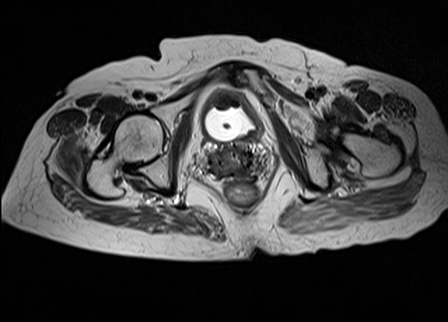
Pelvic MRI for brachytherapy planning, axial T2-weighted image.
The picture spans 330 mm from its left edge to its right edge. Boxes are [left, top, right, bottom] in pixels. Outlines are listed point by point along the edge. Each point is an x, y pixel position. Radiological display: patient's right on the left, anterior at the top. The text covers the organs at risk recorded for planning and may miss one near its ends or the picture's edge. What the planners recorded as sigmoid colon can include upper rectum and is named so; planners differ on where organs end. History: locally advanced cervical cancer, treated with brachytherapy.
This image is taken about 2 cm caudal to the center of the femoral heads. The bladder measures 4.6 x 3.9 cm (width x depth). The rectum is 2.5 x 2.0 cm in width and depth here.
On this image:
- Bladder: outline 217,90 242,93 248,98 261,118 261,137 251,142 212,142 203,135 199,126 202,111
- Rectum: outline 228,181 237,181 238,182 252,184 258,189 256,199 249,206 240,206 237,205 226,192 226,184